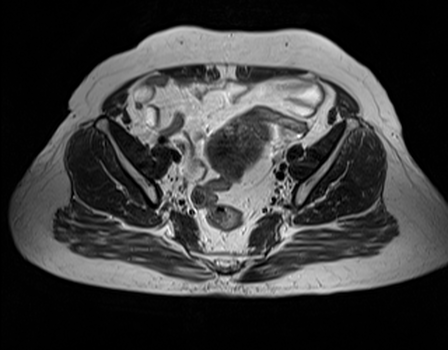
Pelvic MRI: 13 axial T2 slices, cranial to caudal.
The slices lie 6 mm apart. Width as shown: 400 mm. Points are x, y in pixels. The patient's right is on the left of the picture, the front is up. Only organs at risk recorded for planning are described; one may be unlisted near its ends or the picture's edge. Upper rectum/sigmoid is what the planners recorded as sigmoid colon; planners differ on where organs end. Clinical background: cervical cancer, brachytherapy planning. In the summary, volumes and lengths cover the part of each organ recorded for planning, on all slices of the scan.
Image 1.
The slice passes about 5 cm cranial to the center of the femoral heads. Points: upper rectum/sigmoid (203, 196). The upper rectum/sigmoid lies across the midline.
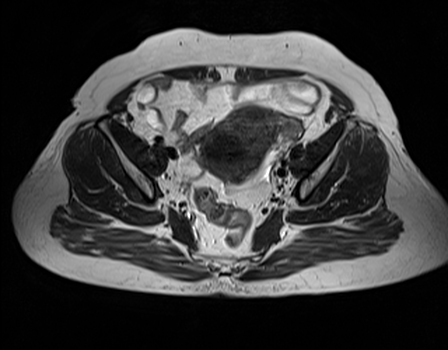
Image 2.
Level: about 4.5 cm above the center of the femoral heads. Points: upper rectum/sigmoid (223, 214). The upper rectum/sigmoid is seen across the midline.
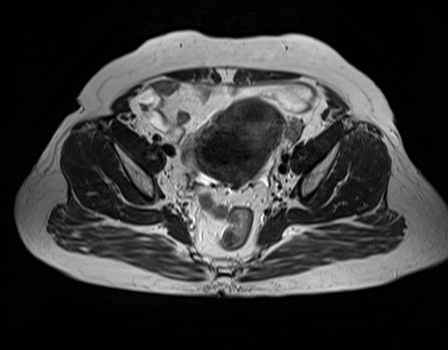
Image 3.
The slice passes about 4 cm cranial to the center of the femoral heads. Points: upper rectum/sigmoid (242, 219). The upper rectum/sigmoid lies across the midline.
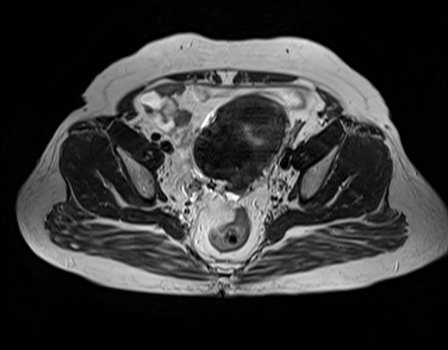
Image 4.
The slice passes about 3.5 cm cranial to the center of the femoral heads. Points: rectum (231, 237).
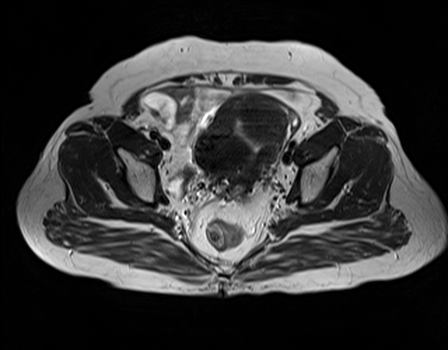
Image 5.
The slice passes about 2.5 cm above the center of the femoral heads. Points: urinary bladder (177, 185), rectum (223, 235).
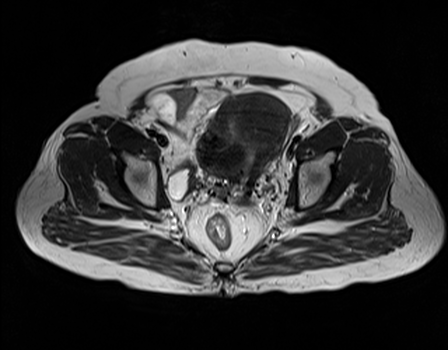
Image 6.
Level: about 2 cm cranial to the center of the femoral heads. Points: urinary bladder (184, 179), rectum (217, 230).
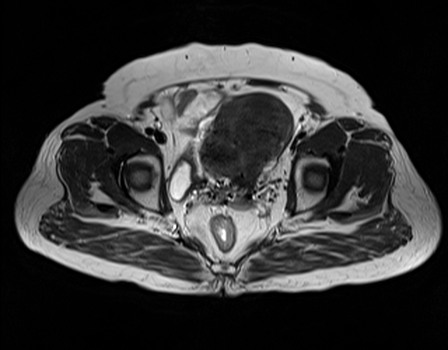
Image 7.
The slice passes about 1.5 cm above the center of the femoral heads. Points: urinary bladder (184, 179), rectum (221, 227), right femoral head (140, 177), left femoral head (314, 178).
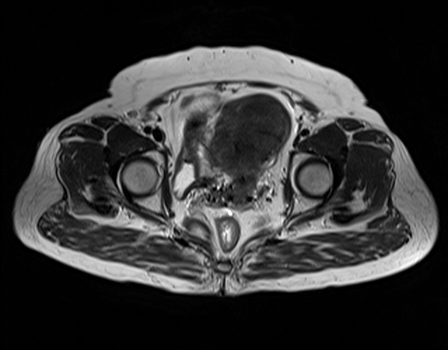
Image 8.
Level: about 1 cm cranial to the center of the femoral heads. Points: urinary bladder (188, 177), rectum (227, 227), right femoral head (139, 177), left femoral head (314, 178).
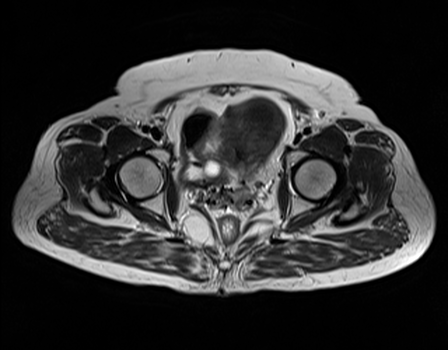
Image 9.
This image is taken near the widest part of the femoral heads. Points: urinary bladder (199, 170), rectum (228, 226), right femoral head (140, 177), left femoral head (315, 178).
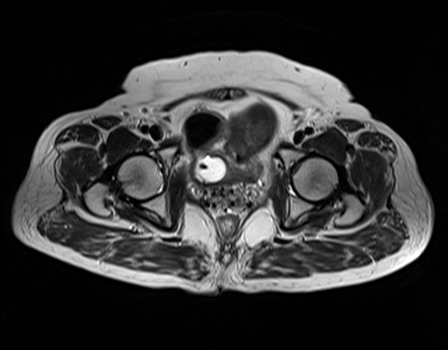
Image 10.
This image is taken near the widest part of the femoral heads. Points: urinary bladder (205, 129), rectum (228, 224).
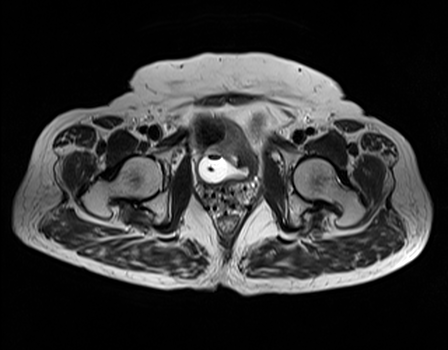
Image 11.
The slice passes about 1 cm caudal to the center of the femoral heads. Points: urinary bladder (224, 156), rectum (230, 223). The rectum measures 20 x 18 mm (width x depth).
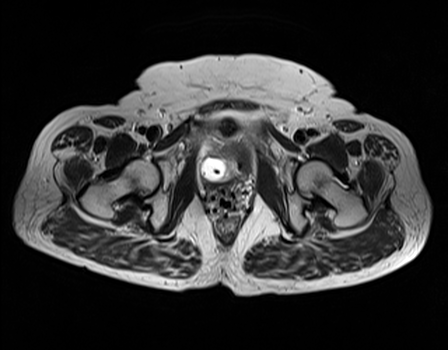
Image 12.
The slice passes about 1.5 cm caudal to the center of the femoral heads. Points: urinary bladder (224, 157), rectum (227, 227). The rectum measures 22 x 19 mm (width x depth).
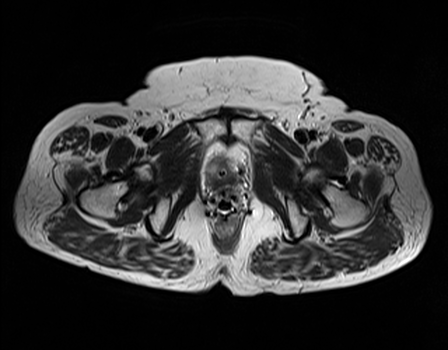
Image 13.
This image is taken about 2 cm caudal to the center of the femoral heads. Points: rectum (227, 230).
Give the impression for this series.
Urinary bladder, as recorded: about 83 mL, 5.1 cm tall. Rectum, recorded part: about 30 mL over 6.3 cm. The recorded part of the upper rectum/sigmoid is 1.8 cm tall, about 22 mL. The rectum is deepest on image 4 (39 mm front to back). The femoral heads are widest near image 9.